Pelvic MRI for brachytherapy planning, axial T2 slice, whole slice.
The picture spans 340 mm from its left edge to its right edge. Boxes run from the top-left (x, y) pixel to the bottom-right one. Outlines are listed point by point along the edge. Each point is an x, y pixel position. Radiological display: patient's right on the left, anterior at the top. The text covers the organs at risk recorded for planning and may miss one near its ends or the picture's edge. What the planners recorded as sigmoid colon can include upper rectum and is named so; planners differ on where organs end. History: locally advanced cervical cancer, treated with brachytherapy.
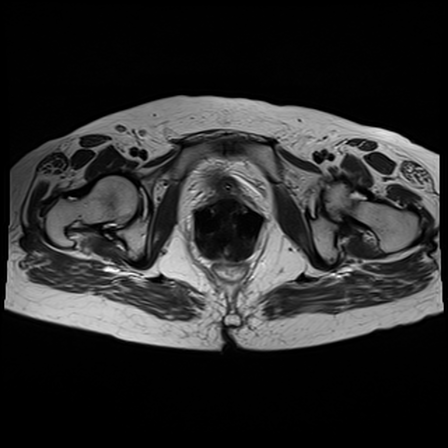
This image is taken about 2 cm below the center of the femoral heads. The rectum measures 29 x 14 mm (width x depth).
Rectum: outline 214,265 217,265 219,266 234,266 235,265 245,265 248,268 248,270 237,280 234,282 226,282 212,269.